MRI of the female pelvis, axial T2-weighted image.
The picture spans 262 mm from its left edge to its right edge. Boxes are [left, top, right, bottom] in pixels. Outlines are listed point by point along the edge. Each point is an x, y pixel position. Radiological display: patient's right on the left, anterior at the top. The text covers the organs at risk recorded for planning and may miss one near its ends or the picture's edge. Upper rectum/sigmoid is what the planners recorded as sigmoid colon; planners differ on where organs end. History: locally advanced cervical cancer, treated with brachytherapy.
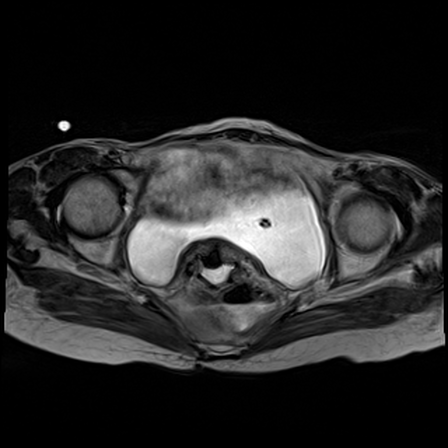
The slice passes about 1.5 cm cranial to the center of the femoral heads. This slice includes the urinary bladder, the rectum and both femoral heads. The urinary bladder is 11.7 x 5.6 cm in width and depth on this image. The urinary bladder and the rectum lie 8 mm apart at their closest.
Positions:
- Urinary bladder: box [126, 192, 325, 286]
- Rectum: box [181, 286, 278, 338]
- Right femoral head: box [64, 175, 124, 234]
- Left femoral head: box [343, 197, 387, 245]